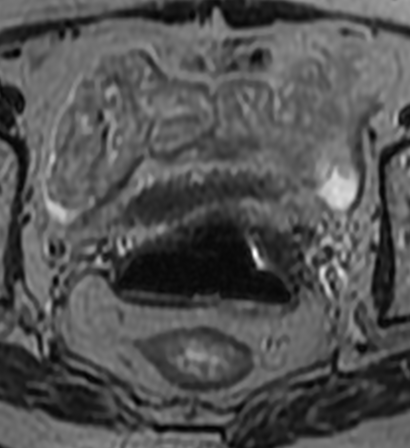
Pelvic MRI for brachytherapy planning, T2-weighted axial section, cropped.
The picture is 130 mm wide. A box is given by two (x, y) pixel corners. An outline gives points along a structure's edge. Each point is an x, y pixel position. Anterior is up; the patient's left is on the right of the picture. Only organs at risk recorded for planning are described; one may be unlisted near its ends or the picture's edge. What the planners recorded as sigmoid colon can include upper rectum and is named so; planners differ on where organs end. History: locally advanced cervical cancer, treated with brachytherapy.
Organs at risk on this slice: the bladder and the rectum. The rectum is 34 x 19 mm in width and depth here. A gap of 33 mm separates the bladder from the rectum on this image. This slice cuts the bladder in two places.
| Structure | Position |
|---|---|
| bladder (part 1) | outline (220, 168) (275, 168) (287, 174) (289, 184) (271, 196) (204, 204) (135, 231) (119, 227) (117, 218) (123, 208) (147, 188) |
| bladder (part 2) | outline (237, 32) (251, 34) (253, 50) (257, 52) (265, 48) (271, 50) (273, 54) (271, 62) (243, 75) (192, 74) (190, 64) (202, 50) |
| rectum | outline (164, 330) (224, 332) (247, 348) (249, 368) (241, 378) (222, 389) (202, 389) (178, 383) (143, 350) (147, 336) |